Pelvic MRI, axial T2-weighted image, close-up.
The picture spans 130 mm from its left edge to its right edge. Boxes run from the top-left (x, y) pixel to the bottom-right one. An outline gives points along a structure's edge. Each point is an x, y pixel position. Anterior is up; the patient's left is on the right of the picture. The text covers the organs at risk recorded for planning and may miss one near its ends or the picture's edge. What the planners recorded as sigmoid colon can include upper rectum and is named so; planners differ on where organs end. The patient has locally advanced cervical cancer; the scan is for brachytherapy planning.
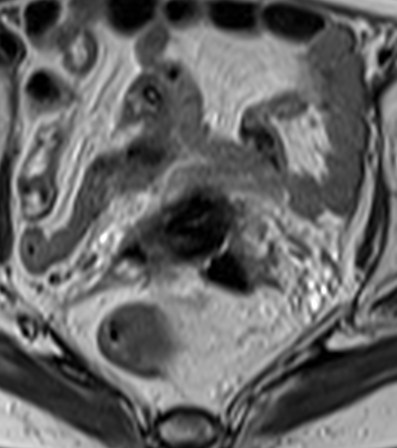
Organs at risk on this slice: the urinary bladder and the rectum. The urinary bladder is 1.4 x 1.4 cm in width and depth on this image. The urinary bladder and the rectum lie 60 mm apart at their closest.
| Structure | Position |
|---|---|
| urinary bladder | outline 132,78 152,78 162,92 162,112 155,118 125,118 122,115 |
| rectum | outline 118,302 162,302 175,316 175,346 162,373 125,373 95,346 95,329 |